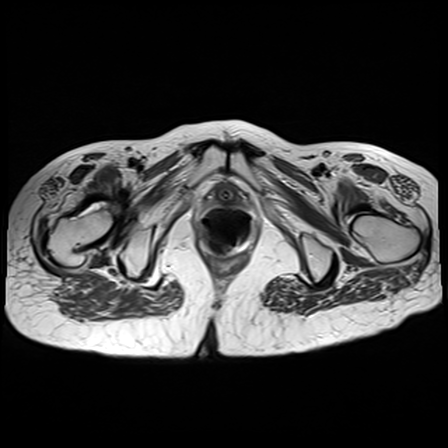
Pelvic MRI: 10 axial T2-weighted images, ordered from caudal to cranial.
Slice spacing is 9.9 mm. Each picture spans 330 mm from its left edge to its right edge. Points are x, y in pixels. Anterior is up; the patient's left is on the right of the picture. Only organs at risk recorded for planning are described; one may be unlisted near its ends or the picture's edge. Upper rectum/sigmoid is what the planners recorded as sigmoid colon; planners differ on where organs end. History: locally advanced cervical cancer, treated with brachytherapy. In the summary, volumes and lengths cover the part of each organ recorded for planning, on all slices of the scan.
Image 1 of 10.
This image is taken about 3 cm below the center of the femoral heads. Points: rectum (230, 265).
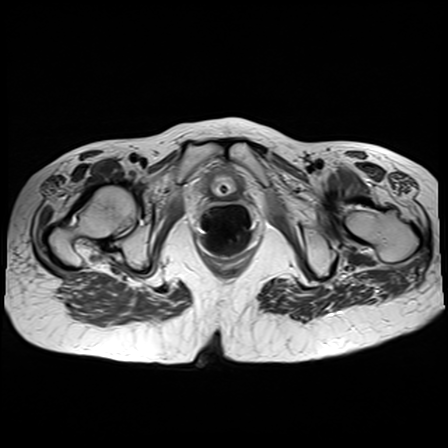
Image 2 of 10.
Level: about 2 cm below the center of the femoral heads. Points: bladder (224, 184), rectum (227, 268).
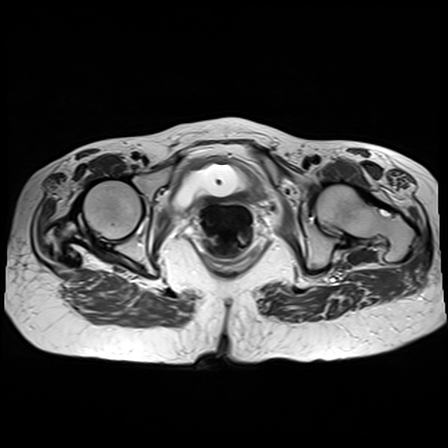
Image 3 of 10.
The slice passes about 1 cm below the center of the femoral heads. Points: bladder (214, 177), rectum (221, 269). The rectum measures 43 x 23 mm (width x depth).
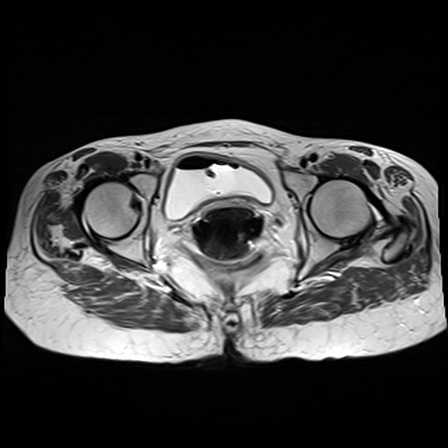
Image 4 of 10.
This image is taken near the center of the femoral heads. Points: bladder (195, 179), rectum (228, 277), right femoral head (109, 212), left femoral head (338, 207).
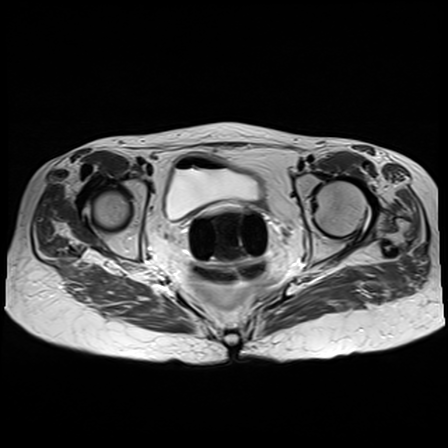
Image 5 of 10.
This image is taken about 1 cm above the center of the femoral heads. Points: bladder (198, 179), rectum (221, 287), right femoral head (109, 210), left femoral head (340, 206). A gap of 33 mm separates the bladder from the rectum on this image.
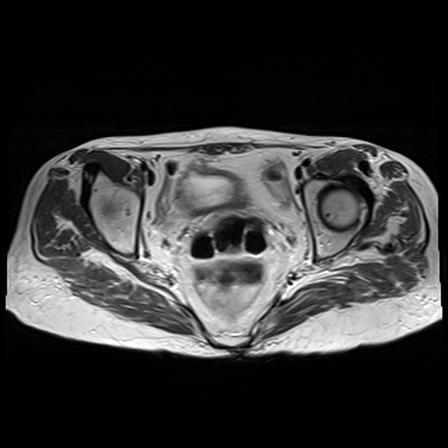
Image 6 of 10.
The slice passes about 2 cm cranial to the center of the femoral heads. Points: bladder (202, 188), rectum (228, 286), left femoral head (339, 207). The bladder measures 54 x 39 mm (width x depth).
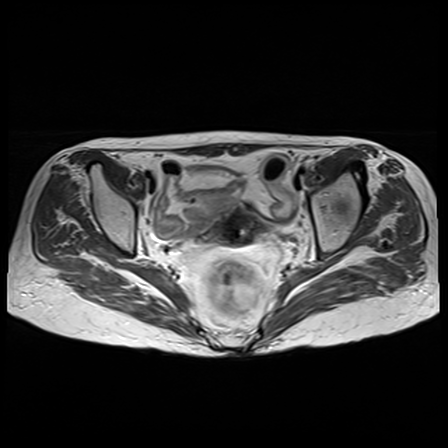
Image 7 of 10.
Level: about 3 cm above the center of the femoral heads. Points: rectum (234, 287). The rectum measures 43 x 41 mm (width x depth).
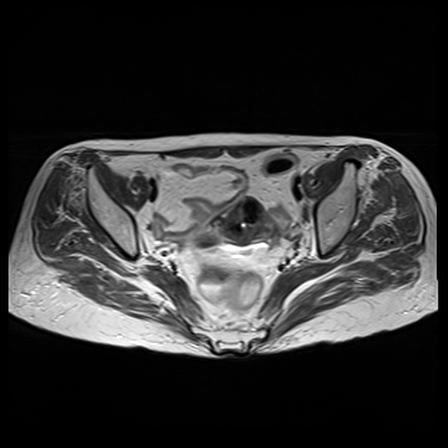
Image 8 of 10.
Level: about 4 cm cranial to the center of the femoral heads. Points: upper rectum/sigmoid colon (221, 280). The upper rectum/sigmoid colon is seen across the midline.
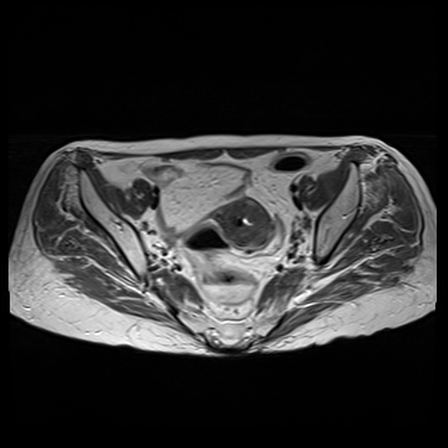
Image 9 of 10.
The slice passes about 5 cm cranial to the center of the femoral heads. Points: upper rectum/sigmoid colon (221, 277). The upper rectum/sigmoid colon is seen across the midline.
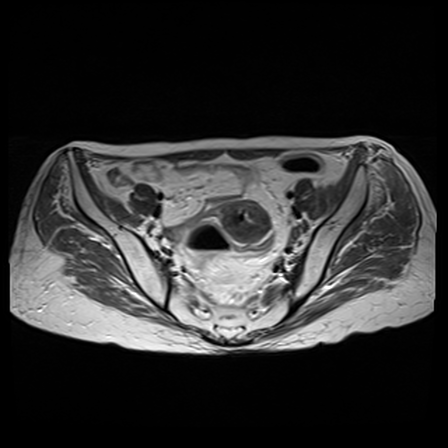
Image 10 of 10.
The slice passes about 6 cm above the center of the femoral heads. Points: upper rectum/sigmoid colon (206, 247). The upper rectum/sigmoid colon lies across the midline.
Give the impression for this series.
- The bladder takes up about 87 mL and is 5.0 cm tall as recorded.
- The recorded part of the rectum is 7.6 cm tall, about 70 mL.
- Upper rectum/sigmoid colon, recorded part: about 48 mL over 2.6 cm in height.
- The rectum is deepest on image 6 (44 mm front to back).
- The femoral heads are widest near image 4.